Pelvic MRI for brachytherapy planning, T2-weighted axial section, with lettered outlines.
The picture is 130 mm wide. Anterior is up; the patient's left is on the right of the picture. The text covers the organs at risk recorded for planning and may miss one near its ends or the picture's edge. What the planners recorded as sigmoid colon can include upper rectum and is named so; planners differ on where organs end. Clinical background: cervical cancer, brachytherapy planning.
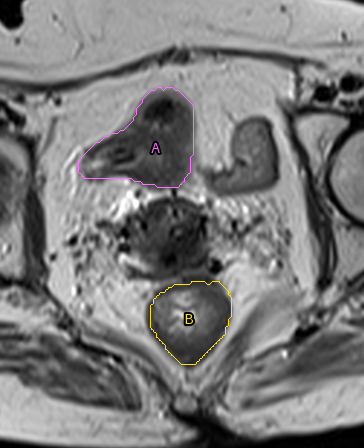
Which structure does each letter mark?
A: urinary bladder
B: rectum
A gap of 34 mm separates the urinary bladder from the rectum on this image.